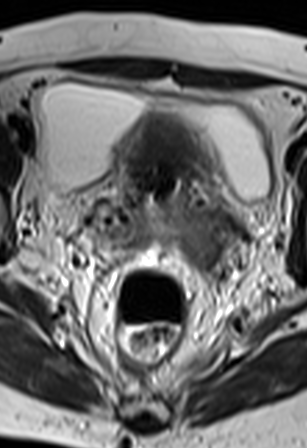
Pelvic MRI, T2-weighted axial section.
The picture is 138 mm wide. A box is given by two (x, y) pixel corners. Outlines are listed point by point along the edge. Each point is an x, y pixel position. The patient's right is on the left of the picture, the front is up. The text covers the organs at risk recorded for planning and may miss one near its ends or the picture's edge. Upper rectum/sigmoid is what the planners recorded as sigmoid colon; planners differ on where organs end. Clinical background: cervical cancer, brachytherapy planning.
Organs at risk on this image: the bladder and the rectum.
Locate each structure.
The bladder is seen at box (39, 81)-(274, 199).
The rectum occupies box (114, 264)-(185, 369).